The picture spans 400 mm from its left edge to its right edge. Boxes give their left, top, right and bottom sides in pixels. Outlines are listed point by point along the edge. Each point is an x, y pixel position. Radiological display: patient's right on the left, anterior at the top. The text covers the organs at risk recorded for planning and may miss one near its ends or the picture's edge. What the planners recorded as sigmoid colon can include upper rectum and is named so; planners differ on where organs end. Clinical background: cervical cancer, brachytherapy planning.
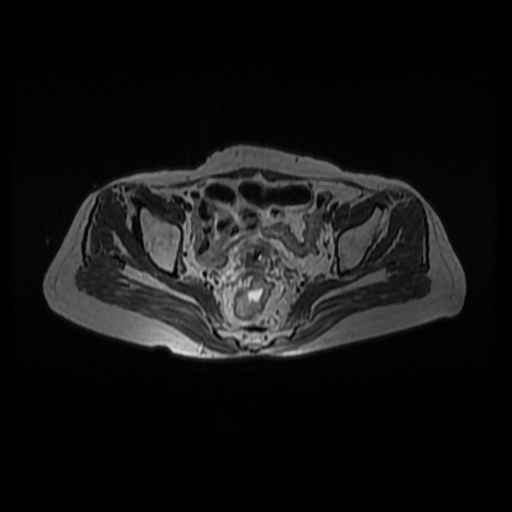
Brachytherapy planning MRI of the pelvis, axial T2-weighted image, whole slice.
Level: about 3 cm cranial to the center of the femoral heads. This slice includes the bladder and the upper rectum/sigmoid colon. The bladder measures 1.6 x 1.1 cm (width x depth). The upper rectum/sigmoid colon lies across the midline.
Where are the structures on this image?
The bladder occupies box left=266, top=206, right=285, bottom=219.
The upper rectum/sigmoid colon is seen at box left=231, top=271, right=275, bottom=318.